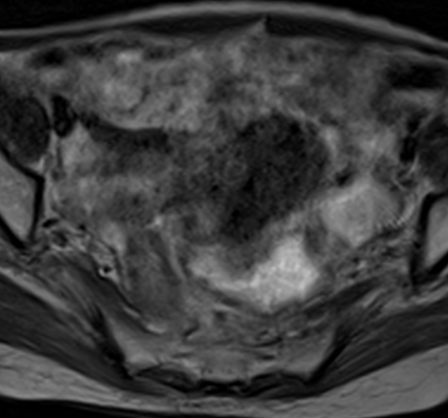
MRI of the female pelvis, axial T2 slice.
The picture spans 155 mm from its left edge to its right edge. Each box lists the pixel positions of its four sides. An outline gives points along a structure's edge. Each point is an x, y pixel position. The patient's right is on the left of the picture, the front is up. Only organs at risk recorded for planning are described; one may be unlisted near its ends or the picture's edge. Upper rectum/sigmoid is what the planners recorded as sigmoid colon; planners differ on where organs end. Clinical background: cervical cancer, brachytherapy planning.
This slice includes the upper rectum/sigmoid colon. The upper rectum/sigmoid colon is seen to the patient's right of the midline.
[{"name": "upper rectum/sigmoid colon", "at": "outline (138, 228) (157, 228) (166, 237) (169, 254) (183, 278) (180, 308) (171, 320) (157, 320) (138, 294) (131, 247) (131, 235)"}]